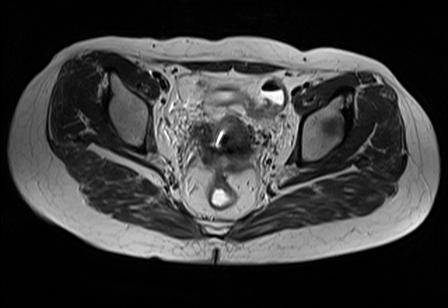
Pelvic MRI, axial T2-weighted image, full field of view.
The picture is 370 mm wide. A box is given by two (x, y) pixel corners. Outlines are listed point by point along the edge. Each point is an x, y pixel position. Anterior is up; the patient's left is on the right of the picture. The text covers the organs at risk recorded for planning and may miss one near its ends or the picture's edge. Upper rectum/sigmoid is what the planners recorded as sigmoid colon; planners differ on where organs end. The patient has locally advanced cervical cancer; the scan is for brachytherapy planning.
The slice passes about 2.5 cm cranial to the center of the femoral heads. The urinary bladder is 6 x 6 mm in width and depth on this image. The rectum measures 22 x 30 mm (width x depth).
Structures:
- Urinary bladder: box (197, 80)-(203, 86)
- Rectum: outline (216, 172) (224, 175) (226, 181) (234, 192) (234, 202) (227, 207) (216, 207) (210, 203) (209, 199) (209, 189)